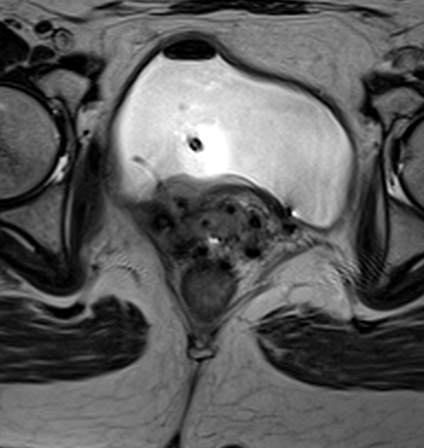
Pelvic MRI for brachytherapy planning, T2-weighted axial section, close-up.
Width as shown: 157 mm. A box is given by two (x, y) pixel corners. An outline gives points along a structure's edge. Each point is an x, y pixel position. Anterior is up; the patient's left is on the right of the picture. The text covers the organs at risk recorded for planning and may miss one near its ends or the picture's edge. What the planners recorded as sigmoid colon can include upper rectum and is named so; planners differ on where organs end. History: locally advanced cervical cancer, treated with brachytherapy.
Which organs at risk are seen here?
This slice includes the bladder and the rectum.
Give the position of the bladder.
Box (104, 31)-(359, 229).
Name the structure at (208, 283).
Rectum.
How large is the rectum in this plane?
The rectum measures 20 x 25 mm (width x depth).
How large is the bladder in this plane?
The bladder measures 95 x 74 mm (width x depth).